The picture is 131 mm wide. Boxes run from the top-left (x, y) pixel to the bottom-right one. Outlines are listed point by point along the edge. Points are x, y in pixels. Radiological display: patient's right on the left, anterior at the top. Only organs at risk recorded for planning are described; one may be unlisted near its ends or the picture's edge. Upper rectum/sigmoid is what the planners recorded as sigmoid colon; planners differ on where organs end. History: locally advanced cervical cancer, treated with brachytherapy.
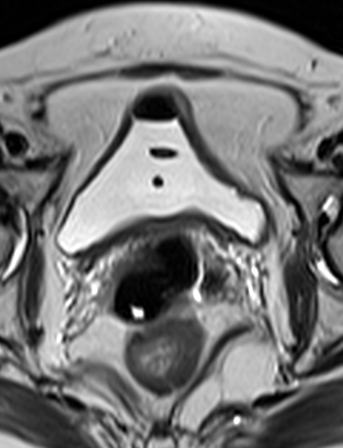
Brachytherapy planning MRI of the pelvis, T2-weighted axial section, magnified view.
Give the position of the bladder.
Outline 150,87 178,90 216,158 270,207 270,230 261,239 244,239 204,213 181,210 167,218 135,221 87,253 58,247 64,213 113,144 130,107.
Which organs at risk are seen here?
Organs at risk on this image: the bladder and the rectum.
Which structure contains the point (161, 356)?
Rectum.
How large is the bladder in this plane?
The bladder is 8.2 x 6.5 cm in width and depth on this image.
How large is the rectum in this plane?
The rectum is 2.8 x 2.8 cm in width and depth here.